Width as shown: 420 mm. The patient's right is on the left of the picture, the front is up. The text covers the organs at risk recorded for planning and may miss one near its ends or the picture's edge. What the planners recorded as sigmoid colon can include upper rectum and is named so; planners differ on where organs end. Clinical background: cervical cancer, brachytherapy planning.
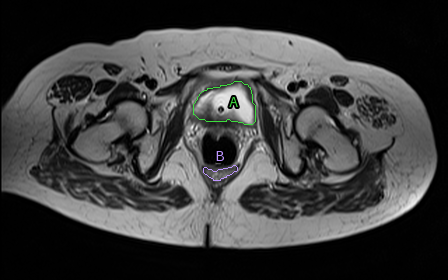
MRI of the female pelvis, axial T2-weighted image, with lettered outlines.
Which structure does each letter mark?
A: bladder
B: rectum
Level: about 2 cm below the center of the femoral heads. The bladder measures 59 x 41 mm (width x depth).